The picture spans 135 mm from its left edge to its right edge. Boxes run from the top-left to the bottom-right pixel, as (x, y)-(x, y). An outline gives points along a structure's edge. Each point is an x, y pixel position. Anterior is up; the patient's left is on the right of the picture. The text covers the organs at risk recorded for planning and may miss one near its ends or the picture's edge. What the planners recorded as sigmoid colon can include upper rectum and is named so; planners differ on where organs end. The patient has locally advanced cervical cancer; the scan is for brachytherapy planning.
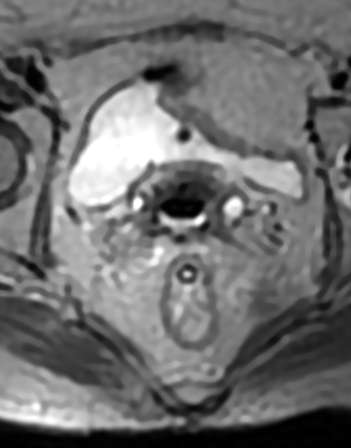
MRI of the female pelvis, T2-weighted axial section, close-up.
The bladder is 93 x 58 mm in width and depth on this image.
The bladder occupies outline (172, 63) (191, 69) (197, 80) (193, 101) (228, 136) (303, 155) (305, 193) (287, 197) (220, 168) (178, 163) (149, 170) (105, 211) (78, 209) (67, 197) (67, 174) (90, 109) (111, 88).
The rectum lies at box (163, 253)-(216, 346).